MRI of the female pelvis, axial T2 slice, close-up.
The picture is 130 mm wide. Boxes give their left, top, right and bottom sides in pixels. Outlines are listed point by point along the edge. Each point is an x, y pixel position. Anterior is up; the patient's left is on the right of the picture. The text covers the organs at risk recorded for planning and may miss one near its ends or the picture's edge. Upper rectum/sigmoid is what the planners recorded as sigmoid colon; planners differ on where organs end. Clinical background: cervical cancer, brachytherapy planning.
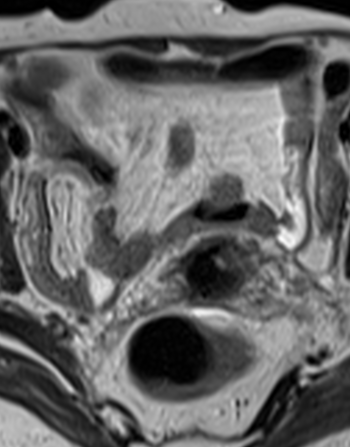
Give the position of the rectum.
Outline (179, 304) (212, 307) (229, 318) (285, 315) (296, 324) (296, 335) (215, 396) (193, 405) (146, 405) (123, 388) (115, 371) (118, 338) (146, 315).
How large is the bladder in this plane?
The urinary bladder measures 9 x 16 mm (width x depth).
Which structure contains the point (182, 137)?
Urinary bladder.
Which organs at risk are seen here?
Organs at risk on this image: the urinary bladder and the rectum.
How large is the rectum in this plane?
The rectum measures 68 x 38 mm (width x depth).